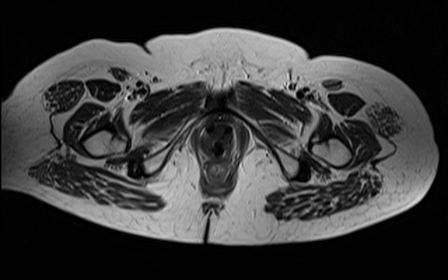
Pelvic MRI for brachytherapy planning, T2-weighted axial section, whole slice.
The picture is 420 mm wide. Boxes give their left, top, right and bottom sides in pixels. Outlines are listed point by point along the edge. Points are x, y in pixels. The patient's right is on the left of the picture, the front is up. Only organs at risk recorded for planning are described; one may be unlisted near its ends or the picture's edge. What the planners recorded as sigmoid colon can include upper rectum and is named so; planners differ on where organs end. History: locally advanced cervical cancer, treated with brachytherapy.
The slice passes about 4.5 cm caudal to the center of the femoral heads. The rectum measures 1.8 x 1.7 cm (width x depth).
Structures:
- Rectum: box left=207, top=164, right=226, bottom=181